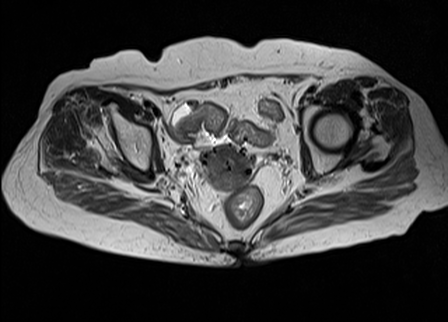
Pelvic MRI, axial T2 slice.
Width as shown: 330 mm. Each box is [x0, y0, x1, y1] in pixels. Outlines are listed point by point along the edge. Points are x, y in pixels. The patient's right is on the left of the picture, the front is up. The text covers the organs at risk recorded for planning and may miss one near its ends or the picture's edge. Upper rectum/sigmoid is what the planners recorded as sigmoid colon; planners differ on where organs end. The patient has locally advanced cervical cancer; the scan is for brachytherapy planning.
The slice passes about 1 cm cranial to the center of the femoral heads. The rectum measures 2.7 x 3.3 cm (width x depth).
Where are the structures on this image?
The rectum occupies outline 251,185 256,185 262,191 262,207 249,224 242,228 237,228 228,220 227,202 241,189.
The left femoral head occupies outline 329,114 338,114 353,129 350,143 339,151 324,150 314,139 315,123.